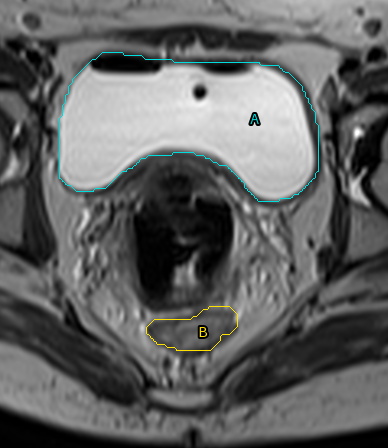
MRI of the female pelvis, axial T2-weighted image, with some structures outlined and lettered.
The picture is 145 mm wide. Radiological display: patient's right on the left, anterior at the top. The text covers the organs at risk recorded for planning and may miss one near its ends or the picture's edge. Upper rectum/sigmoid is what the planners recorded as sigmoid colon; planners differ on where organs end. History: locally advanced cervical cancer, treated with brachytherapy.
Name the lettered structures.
A: bladder
B: rectum
The bladder measures 9.8 x 5.6 cm (width x depth).